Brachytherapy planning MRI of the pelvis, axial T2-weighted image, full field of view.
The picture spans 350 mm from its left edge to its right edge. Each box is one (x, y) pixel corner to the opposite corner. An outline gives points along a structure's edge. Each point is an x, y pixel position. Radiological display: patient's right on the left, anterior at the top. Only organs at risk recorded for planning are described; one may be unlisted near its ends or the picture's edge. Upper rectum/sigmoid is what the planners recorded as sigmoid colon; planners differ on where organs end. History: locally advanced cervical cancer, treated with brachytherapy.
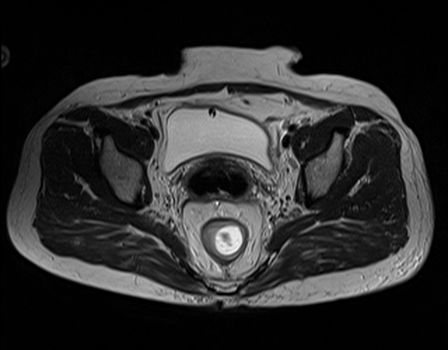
This image is taken about 3.5 cm cranial to the center of the femoral heads. The rectum is 3.8 x 3.9 cm in width and depth here.
The bladder occupies outline 178,102 209,104 259,123 270,136 269,149 273,156 273,167 266,170 258,163 230,153 212,153 189,158 167,171 164,168 165,119.
The rectum is seen at outline 217,214 231,217 248,228 242,249 228,263 220,263 213,255 207,254 200,242 202,227.